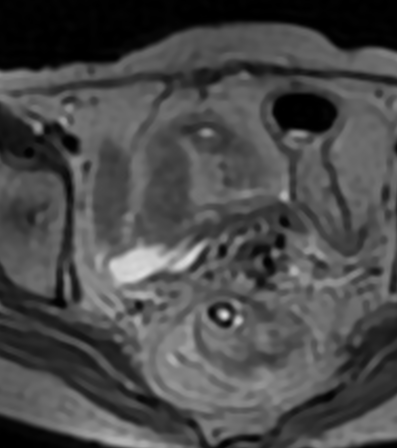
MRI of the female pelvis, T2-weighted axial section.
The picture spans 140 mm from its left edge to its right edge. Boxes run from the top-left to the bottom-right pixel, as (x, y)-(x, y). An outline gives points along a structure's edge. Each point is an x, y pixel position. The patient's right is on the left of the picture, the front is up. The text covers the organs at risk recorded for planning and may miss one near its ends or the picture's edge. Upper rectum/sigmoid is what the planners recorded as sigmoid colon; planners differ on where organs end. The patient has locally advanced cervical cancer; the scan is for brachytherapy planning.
The urinary bladder measures 7.3 x 6.2 cm (width x depth). The rectum measures 4.0 x 3.0 cm (width x depth).
The urinary bladder lies at box (101, 113)-(306, 289).
The rectum occupies outline (217, 292) (261, 305) (274, 313) (299, 313) (309, 326) (305, 347) (295, 360) (267, 372) (225, 374) (217, 370) (198, 343) (200, 311).